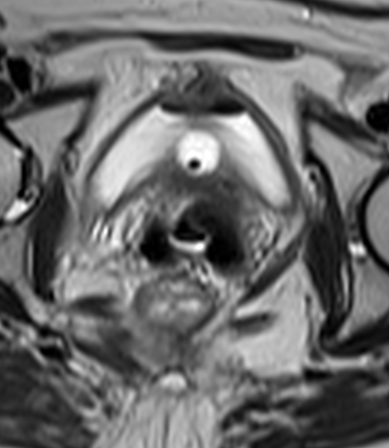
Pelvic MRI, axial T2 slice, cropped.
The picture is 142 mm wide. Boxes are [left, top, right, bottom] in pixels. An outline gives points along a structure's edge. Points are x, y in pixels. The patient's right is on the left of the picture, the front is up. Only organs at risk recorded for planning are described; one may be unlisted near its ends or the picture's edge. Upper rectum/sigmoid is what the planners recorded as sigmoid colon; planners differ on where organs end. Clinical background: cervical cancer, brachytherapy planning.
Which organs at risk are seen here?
This slice includes the urinary bladder and the rectum.
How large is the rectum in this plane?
The rectum measures 29 x 22 mm (width x depth).
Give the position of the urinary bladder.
Outline 206,77 238,91 260,113 285,163 289,195 274,202 235,174 184,174 170,166 91,213 84,195 109,145 152,102.
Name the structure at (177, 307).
Rectum.
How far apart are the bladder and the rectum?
A gap of 32 mm separates the urinary bladder from the rectum on this image.